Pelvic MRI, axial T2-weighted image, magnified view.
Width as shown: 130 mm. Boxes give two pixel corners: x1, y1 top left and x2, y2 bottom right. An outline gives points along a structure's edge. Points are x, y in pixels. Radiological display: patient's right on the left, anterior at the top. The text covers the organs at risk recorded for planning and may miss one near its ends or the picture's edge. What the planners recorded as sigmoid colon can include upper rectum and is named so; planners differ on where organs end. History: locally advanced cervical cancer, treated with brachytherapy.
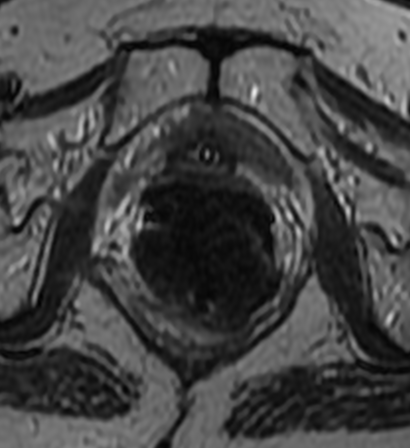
Organs at risk on this slice: the bladder and the rectum. The bladder is 43 x 21 mm in width and depth on this image. The rectum is 31 x 16 mm in width and depth here.
The bladder occupies outline 200,111 227,113 271,137 289,152 289,170 277,174 251,158 224,149 206,149 184,158 160,156 156,151 158,141 178,123.
The rectum occupies outline 147,299 154,299 196,320 226,324 231,328 233,338 226,346 204,346 176,338 141,316 139,306.